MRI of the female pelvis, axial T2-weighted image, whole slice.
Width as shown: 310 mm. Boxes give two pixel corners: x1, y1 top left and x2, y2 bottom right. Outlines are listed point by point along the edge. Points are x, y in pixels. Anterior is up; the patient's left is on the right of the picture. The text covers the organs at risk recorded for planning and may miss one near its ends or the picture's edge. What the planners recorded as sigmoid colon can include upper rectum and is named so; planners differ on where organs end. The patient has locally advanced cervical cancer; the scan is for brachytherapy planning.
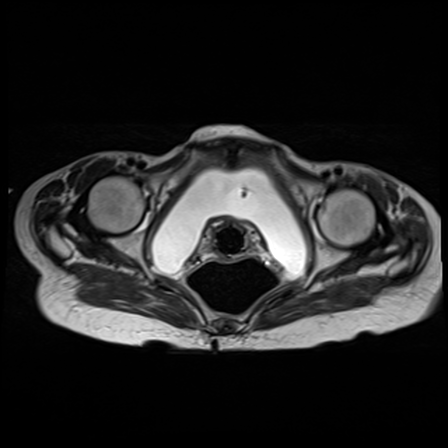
The slice passes near the center of the femoral heads. Organs at risk on this image: the bladder, the rectum and both femoral heads. The bladder measures 118 x 92 mm (width x depth). The bladder and the rectum lie 5 mm apart at their closest. On this section the femoral heads are 45 mm (right) and 43 mm (left) across.
[{"name": "bladder", "at": "outline 226,146 254,146 261,150 311,226 314,251 307,268 298,276 286,276 251,220 231,214 219,214 212,219 200,230 191,255 174,272 160,275 146,263 147,231 184,175 200,160"}, {"name": "rectum", "at": "outline 247,256 263,259 277,276 279,283 240,315 223,314 206,307 185,282 188,272 207,261 237,261"}, {"name": "right femoral head", "at": "outline 112,174 136,181 143,198 137,224 123,231 100,230 88,220 88,199 95,182"}, {"name": "left femoral head", "at": "outline 339,188 363,195 370,202 374,212 374,223 370,235 352,247 339,247 332,244 321,230 319,210 328,198"}]